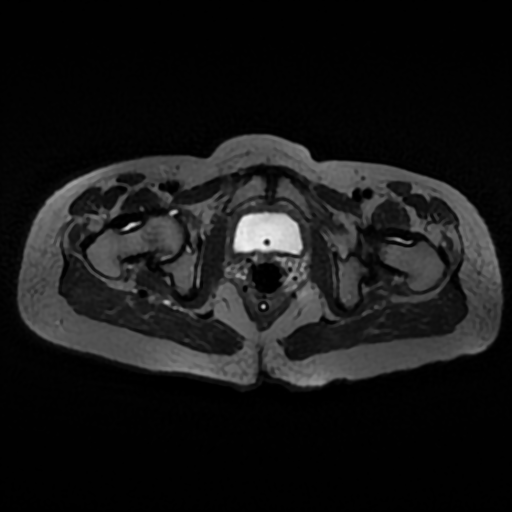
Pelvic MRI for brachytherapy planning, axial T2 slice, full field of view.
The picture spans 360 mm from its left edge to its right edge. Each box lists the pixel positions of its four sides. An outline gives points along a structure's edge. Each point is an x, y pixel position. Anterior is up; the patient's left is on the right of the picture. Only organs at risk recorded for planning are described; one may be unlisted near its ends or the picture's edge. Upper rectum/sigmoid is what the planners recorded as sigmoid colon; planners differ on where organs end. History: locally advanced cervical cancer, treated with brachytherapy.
Level: about 1.5 cm caudal to the center of the femoral heads. Organs at risk on this image: the urinary bladder and the rectum.
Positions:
- Urinary bladder: box left=230, top=206, right=304, bottom=255
- Rectum: box left=245, top=292, right=286, bottom=315